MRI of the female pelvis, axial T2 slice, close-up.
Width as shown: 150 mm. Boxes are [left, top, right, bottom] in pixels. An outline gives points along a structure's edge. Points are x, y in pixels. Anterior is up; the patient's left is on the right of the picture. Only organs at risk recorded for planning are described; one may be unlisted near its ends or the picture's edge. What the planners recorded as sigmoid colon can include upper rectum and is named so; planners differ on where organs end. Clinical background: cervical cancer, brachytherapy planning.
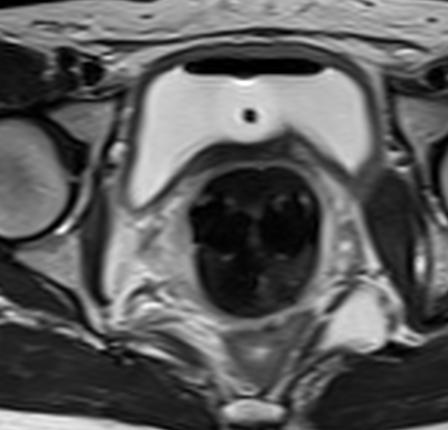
The bladder measures 8.5 x 5.6 cm (width x depth). The rectum is 2.8 x 2.4 cm in width and depth here.
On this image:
- Bladder: outline 227,44 307,44 335,50 356,66 375,103 375,149 366,168 356,177 338,174 301,140 279,156 208,146 152,199 131,208 125,202 131,109 146,75 177,54
- Rectum: outline 291,313 307,313 310,322 285,350 273,375 267,381 257,381 233,353 230,332 233,329 267,329 282,322